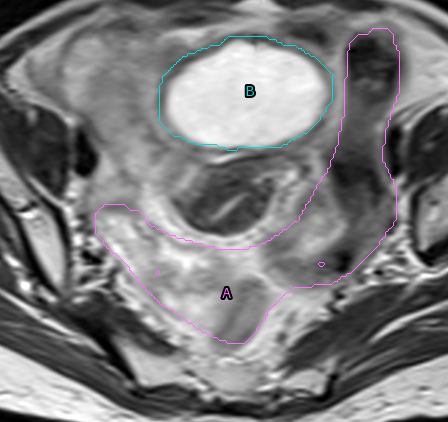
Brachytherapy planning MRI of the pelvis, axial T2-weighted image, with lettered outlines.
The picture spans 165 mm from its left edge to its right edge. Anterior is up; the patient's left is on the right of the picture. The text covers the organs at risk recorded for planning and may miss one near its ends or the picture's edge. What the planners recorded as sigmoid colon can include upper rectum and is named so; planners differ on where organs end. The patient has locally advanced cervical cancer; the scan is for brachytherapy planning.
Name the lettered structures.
A: upper rectum/sigmoid
B: urinary bladder
The upper rectum/sigmoid lies across the midline. The upper rectum/sigmoid lies 5 mm from the urinary bladder.